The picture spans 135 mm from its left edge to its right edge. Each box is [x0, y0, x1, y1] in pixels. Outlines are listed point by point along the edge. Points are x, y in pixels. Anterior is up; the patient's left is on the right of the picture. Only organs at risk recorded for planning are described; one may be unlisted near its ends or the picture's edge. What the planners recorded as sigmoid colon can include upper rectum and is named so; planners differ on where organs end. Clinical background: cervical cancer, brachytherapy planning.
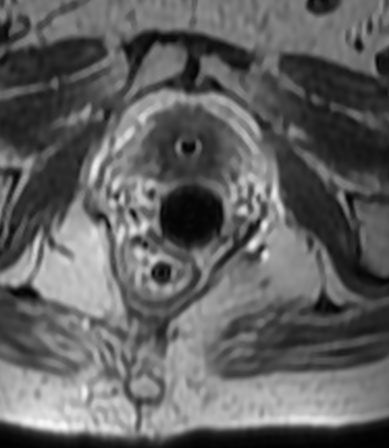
Brachytherapy planning MRI of the pelvis, T2-weighted axial section, magnified view.
Organs at risk on this image: the bladder and the rectum. The rectum measures 25 x 23 mm (width x depth).
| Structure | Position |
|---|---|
| bladder | outline 167,111 204,111 234,127 250,150 244,169 225,179 157,179 111,167 111,155 142,123 |
| rectum | outline 142,236 157,238 171,254 192,263 194,277 188,288 163,300 144,300 130,290 125,254 130,244 |